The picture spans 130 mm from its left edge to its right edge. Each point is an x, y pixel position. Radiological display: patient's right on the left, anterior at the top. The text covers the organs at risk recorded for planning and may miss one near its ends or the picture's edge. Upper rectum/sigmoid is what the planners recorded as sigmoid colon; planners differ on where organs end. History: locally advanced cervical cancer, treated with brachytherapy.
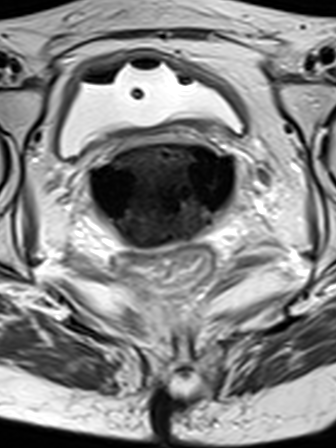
MRI of the female pelvis, axial T2-weighted image, magnified view.
The urinary bladder is 77 x 44 mm in width and depth on this image. The rectum is 40 x 28 mm in width and depth here. A gap of 41 mm separates the urinary bladder from the rectum on this image.
Positions:
- Urinary bladder: (124, 88)
- Rectum: (168, 280)